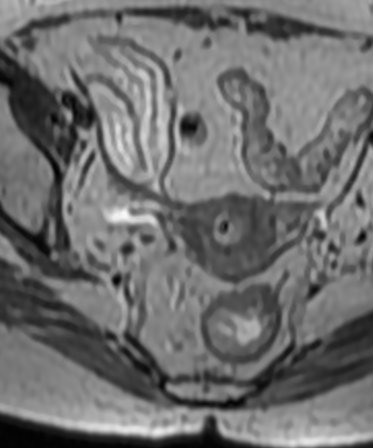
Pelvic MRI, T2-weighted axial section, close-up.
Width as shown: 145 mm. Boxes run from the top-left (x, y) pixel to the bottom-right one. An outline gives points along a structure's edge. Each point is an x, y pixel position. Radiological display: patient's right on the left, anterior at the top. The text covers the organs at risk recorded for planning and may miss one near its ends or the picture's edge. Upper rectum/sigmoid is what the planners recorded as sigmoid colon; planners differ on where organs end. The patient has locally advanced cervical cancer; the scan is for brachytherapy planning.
The rectum is 3.3 x 2.9 cm in width and depth here.
[{"name": "bladder", "at": "box (181, 113) to (207, 147)"}, {"name": "rectum", "at": "box (202, 284) to (285, 357)"}]